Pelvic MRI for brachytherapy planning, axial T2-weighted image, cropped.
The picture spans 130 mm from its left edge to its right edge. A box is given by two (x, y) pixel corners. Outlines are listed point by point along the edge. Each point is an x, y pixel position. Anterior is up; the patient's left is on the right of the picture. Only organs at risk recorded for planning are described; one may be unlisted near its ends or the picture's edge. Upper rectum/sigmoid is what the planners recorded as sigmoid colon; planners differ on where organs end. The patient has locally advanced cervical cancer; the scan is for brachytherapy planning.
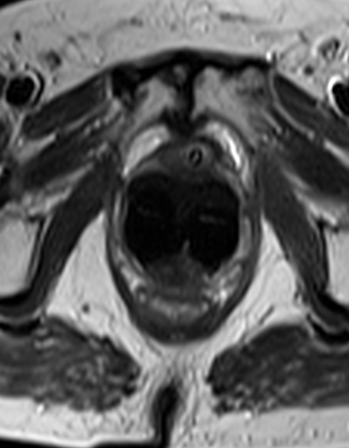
The rectum measures 30 x 17 mm (width x depth).
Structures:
- Rectum: outline (141, 287) (150, 287) (159, 299) (206, 299) (212, 312) (194, 330) (175, 330) (138, 305) (135, 293)